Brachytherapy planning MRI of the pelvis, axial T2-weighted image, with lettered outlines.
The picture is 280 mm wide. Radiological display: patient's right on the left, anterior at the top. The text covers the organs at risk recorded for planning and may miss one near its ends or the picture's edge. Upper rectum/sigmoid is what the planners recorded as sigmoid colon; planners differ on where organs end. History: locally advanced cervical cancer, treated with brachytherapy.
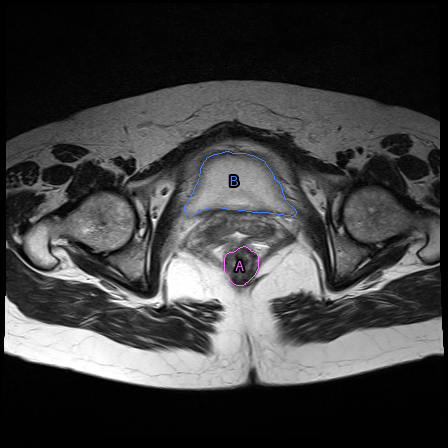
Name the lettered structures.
A: rectum
B: bladder
Level: about 1 cm below the center of the femoral heads. The rectum is 22 x 25 mm in width and depth here.